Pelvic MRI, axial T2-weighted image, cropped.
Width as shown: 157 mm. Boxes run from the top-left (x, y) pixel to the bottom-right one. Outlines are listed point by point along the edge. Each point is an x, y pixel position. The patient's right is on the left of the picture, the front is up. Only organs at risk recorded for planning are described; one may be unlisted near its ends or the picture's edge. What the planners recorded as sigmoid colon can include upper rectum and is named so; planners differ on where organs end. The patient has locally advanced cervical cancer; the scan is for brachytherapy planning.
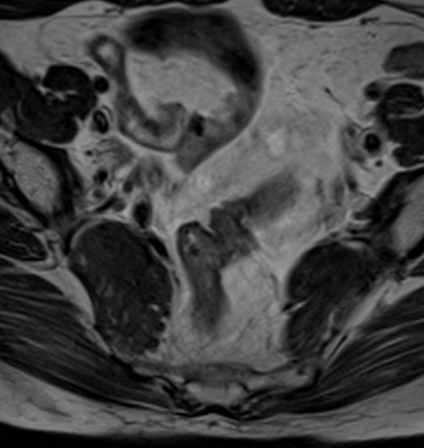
The upper rectum/sigmoid colon lies across the midline.
Upper rectum/sigmoid colon: outline 281,173 294,182 292,197 252,215 252,248 244,259 224,270 219,319 213,330 199,330 195,323 193,283 180,244 182,226 191,219 210,222 215,208 228,197 255,191.